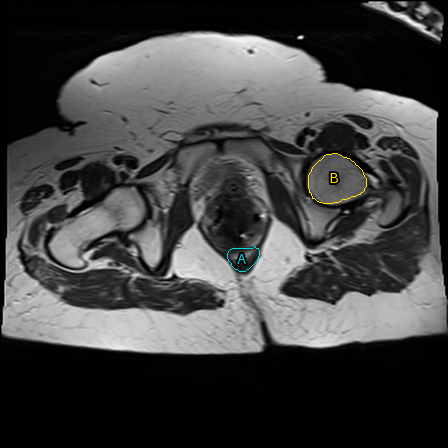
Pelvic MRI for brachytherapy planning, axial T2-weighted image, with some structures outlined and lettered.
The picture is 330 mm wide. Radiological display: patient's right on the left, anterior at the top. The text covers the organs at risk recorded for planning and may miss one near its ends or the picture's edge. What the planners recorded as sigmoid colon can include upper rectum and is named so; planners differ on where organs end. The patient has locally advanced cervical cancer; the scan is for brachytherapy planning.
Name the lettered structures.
A: rectum
B: left femoral head
This image is taken about 1 cm below the center of the femoral heads.